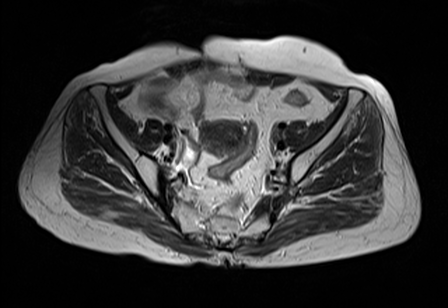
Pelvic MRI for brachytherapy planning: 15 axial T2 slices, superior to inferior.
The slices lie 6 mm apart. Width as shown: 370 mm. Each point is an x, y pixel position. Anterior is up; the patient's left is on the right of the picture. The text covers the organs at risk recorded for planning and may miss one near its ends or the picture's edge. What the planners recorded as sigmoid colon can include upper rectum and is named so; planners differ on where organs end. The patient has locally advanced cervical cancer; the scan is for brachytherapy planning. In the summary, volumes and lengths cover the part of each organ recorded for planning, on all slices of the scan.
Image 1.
Level: about 5.5 cm cranial to the center of the femoral heads. Points: upper rectum/sigmoid (223, 170). The upper rectum/sigmoid lies across the midline.
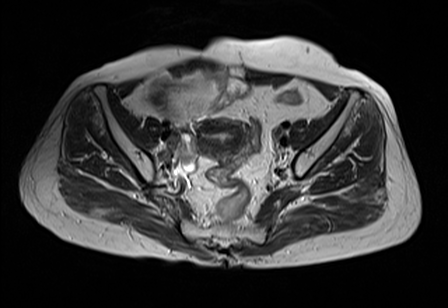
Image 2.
This image is taken about 5 cm cranial to the center of the femoral heads. Points: upper rectum/sigmoid (230, 206). The upper rectum/sigmoid lies across the midline.
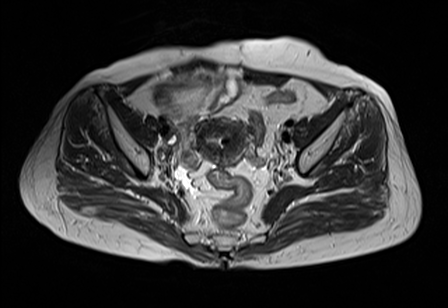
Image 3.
Level: about 4.5 cm cranial to the center of the femoral heads. Points: upper rectum/sigmoid (228, 214). The upper rectum/sigmoid is seen across the midline.
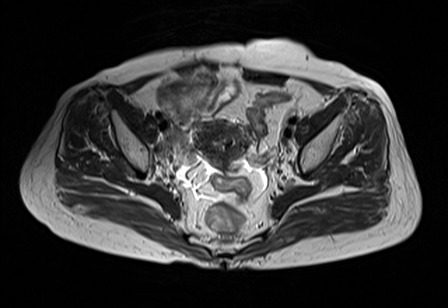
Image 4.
Level: about 4 cm cranial to the center of the femoral heads. Points: rectum (221, 217), upper rectum/sigmoid (241, 185). The upper rectum/sigmoid is seen across the midline.
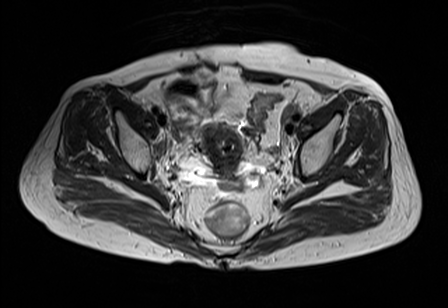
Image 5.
This image is taken about 3.5 cm cranial to the center of the femoral heads. Points: bladder (235, 115), rectum (230, 220).
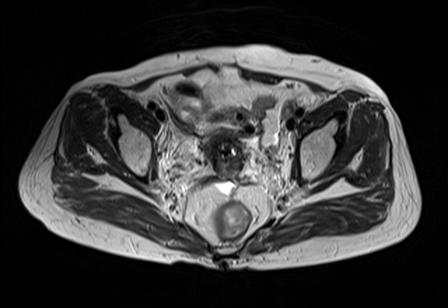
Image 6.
The slice passes about 2.5 cm above the center of the femoral heads. Points: bladder (249, 121), rectum (231, 221). The rectum measures 34 x 34 mm (width x depth).
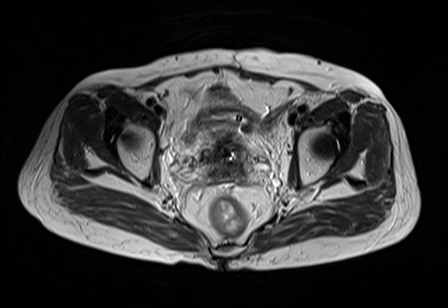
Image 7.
This image is taken about 2 cm cranial to the center of the femoral heads. Points: bladder (219, 109), rectum (226, 213).
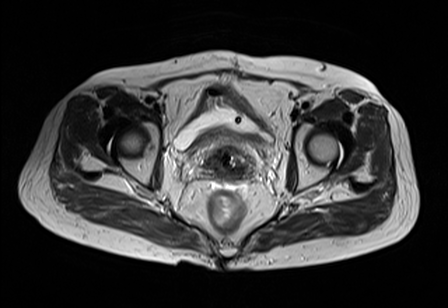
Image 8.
This image is taken about 1.5 cm above the center of the femoral heads. Points: bladder (220, 108), rectum (226, 209), right femoral head (130, 142), left femoral head (321, 147). The bladder is 86 x 58 mm in width and depth on this image. The bladder and the rectum lie 41 mm apart at their closest.
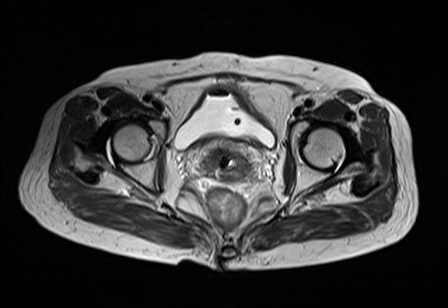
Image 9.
Level: about 1 cm above the center of the femoral heads. Points: bladder (224, 111), rectum (227, 209), right femoral head (132, 142), left femoral head (324, 147). The rectum measures 35 x 36 mm (width x depth).
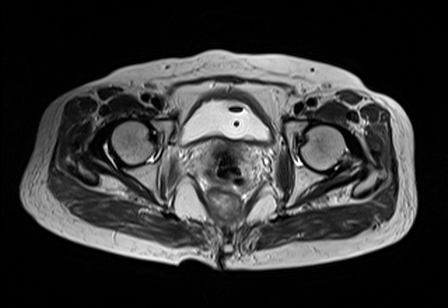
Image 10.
Level: near the center of the femoral heads. Points: bladder (221, 112), rectum (226, 205), right femoral head (130, 140), left femoral head (324, 146). The bladder is 82 x 50 mm in width and depth on this image. The bladder and the rectum lie 39 mm apart at their closest.
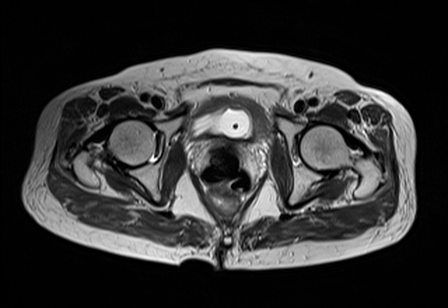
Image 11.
The slice passes near the center of the femoral heads. Points: bladder (241, 118), rectum (226, 205).
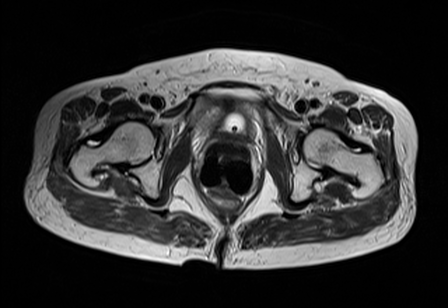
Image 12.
The slice passes about 1 cm below the center of the femoral heads. Points: bladder (234, 123), rectum (224, 205). The bladder is 36 x 30 mm in width and depth on this image.
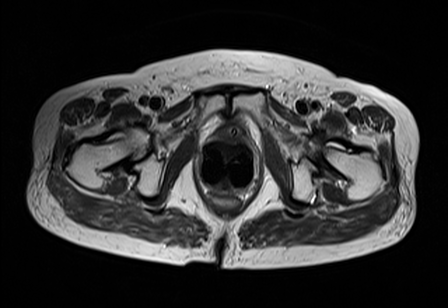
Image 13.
Level: about 1.5 cm below the center of the femoral heads. Points: rectum (228, 203).
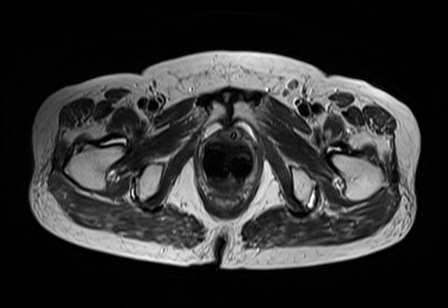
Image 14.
This image is taken about 2 cm caudal to the center of the femoral heads. Points: rectum (223, 205).
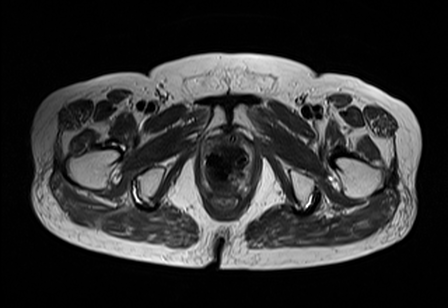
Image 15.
This image is taken about 2.5 cm caudal to the center of the femoral heads. Points: rectum (221, 203).
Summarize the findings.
- The bladder takes up about 79 mL and is 4.5 cm tall as recorded.
- The recorded part of the rectum is 6.9 cm tall, about 42 mL.
- Upper rectum/sigmoid, recorded part: about 24 mL over 2.7 cm in height.
- The rectum is deepest on image 9 (36 mm front to back).
- The femoral heads are widest near image 10.